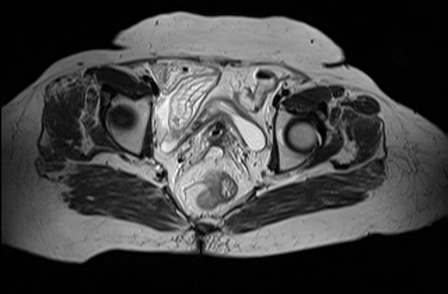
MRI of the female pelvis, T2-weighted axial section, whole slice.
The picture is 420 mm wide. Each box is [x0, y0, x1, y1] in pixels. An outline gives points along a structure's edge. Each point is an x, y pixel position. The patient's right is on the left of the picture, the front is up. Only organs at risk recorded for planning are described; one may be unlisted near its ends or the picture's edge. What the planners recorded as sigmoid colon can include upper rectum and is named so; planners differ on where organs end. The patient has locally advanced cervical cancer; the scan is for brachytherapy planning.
This image is taken about 2 cm cranial to the center of the femoral heads. The bladder measures 98 x 51 mm (width x depth).
[{"name": "bladder", "at": "outline 216,98 224,98 230,101 254,121 265,136 265,147 262,150 255,150 247,143 237,128 234,119 226,109 216,111 209,115 170,150 164,151 161,149 161,142 164,139 171,139 193,121 212,100"}, {"name": "rectum", "at": "outline 207,172 226,174 231,178 237,191 230,202 212,209 203,209 199,205 199,198 207,189 205,182 205,175"}, {"name": "left femoral head", "at": "outline 297,123 305,123 314,132 312,143 307,147 296,147 289,142 289,132"}]